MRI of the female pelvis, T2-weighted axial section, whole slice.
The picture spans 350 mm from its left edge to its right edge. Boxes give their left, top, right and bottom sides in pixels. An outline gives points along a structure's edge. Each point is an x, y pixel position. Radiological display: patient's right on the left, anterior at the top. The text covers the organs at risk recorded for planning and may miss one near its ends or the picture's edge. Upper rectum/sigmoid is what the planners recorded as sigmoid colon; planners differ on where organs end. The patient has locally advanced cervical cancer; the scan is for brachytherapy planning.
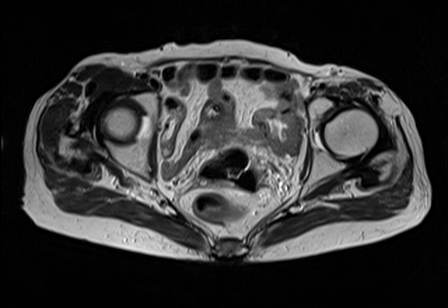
Level: about 1 cm above the center of the femoral heads. This slice includes the urinary bladder, the rectum and both femoral heads. The urinary bladder measures 1.9 x 1.9 cm (width x depth).
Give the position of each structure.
The urinary bladder occupies outline (209, 100) (220, 102) (223, 105) (223, 116) (210, 122) (203, 122) (200, 119) (200, 115) (205, 104).
The rectum is seen at outline (200, 192) (217, 192) (233, 202) (240, 202) (248, 207) (248, 216) (240, 223) (228, 224) (203, 220) (192, 212) (192, 202).
The right femoral head lies at outline (114, 107) (126, 107) (135, 111) (135, 129) (126, 140) (114, 139) (105, 129) (107, 118).
The left femoral head is seen at outline (353, 109) (364, 111) (371, 116) (377, 125) (377, 135) (360, 153) (352, 156) (335, 154) (325, 144) (326, 125) (339, 114).